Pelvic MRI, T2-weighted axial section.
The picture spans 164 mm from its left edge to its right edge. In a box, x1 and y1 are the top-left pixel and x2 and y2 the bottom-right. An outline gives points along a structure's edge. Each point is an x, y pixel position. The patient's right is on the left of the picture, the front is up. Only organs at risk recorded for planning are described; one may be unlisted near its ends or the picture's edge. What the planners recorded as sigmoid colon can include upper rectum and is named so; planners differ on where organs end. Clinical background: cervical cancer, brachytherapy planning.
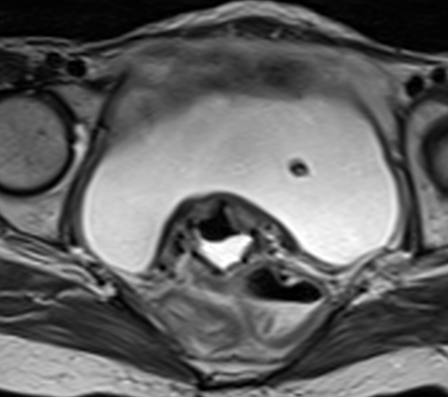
This slice includes the bladder and the upper rectum/sigmoid colon. The bladder measures 118 x 67 mm (width x depth). The upper rectum/sigmoid colon lies across the midline. The upper rectum/sigmoid colon comes within 6 mm of the bladder.
The bladder is seen at outline 210,91 284,101 334,93 358,107 376,128 400,196 392,239 360,260 323,262 257,204 212,191 183,202 170,215 149,265 117,270 93,257 80,233 80,204 107,144 151,114.
The upper rectum/sigmoid colon occupies outline 260,262 294,268 329,286 331,305 315,326 281,344 236,339 210,350 162,315 159,302 167,292 220,281.